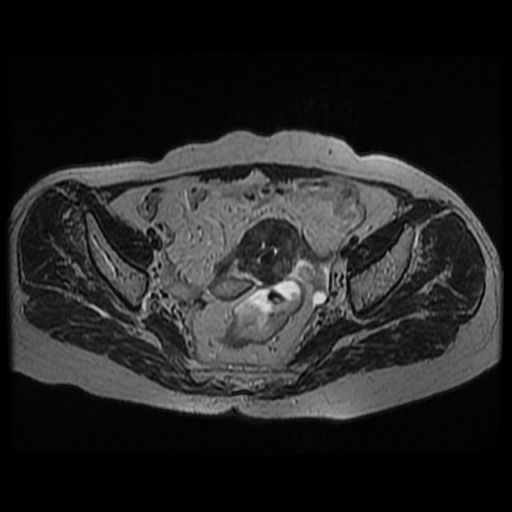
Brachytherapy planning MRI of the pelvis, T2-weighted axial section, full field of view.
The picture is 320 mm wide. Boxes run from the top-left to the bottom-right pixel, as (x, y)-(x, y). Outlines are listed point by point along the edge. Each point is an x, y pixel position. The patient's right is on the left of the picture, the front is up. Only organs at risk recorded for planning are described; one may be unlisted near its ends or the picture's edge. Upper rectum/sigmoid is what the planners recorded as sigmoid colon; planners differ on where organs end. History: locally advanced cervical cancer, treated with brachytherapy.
Level: about 4 cm cranial to the center of the femoral heads. Organs at risk on this image: the upper rectum/sigmoid colon. The upper rectum/sigmoid colon lies across the midline.
On this image:
- Upper rectum/sigmoid colon: outline (281, 280) (294, 280) (304, 286) (305, 299) (300, 309) (262, 342) (237, 348) (225, 346) (220, 336) (232, 323) (233, 306) (254, 288)